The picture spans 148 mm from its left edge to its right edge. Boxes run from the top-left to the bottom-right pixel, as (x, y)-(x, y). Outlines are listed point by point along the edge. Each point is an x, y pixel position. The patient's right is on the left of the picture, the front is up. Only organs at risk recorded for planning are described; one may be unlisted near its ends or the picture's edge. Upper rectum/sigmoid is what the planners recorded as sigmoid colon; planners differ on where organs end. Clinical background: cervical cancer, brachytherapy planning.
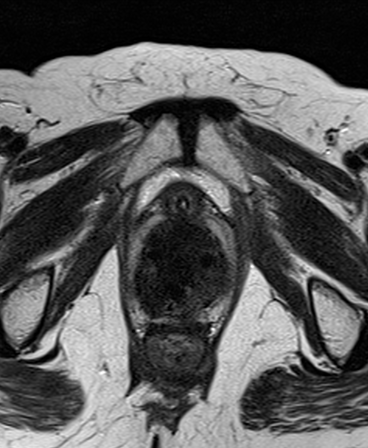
Brachytherapy planning MRI of the pelvis, axial T2-weighted image, cropped.
The rectum is 24 x 23 mm in width and depth here.
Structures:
- Rectum: box (146, 327)-(206, 383)